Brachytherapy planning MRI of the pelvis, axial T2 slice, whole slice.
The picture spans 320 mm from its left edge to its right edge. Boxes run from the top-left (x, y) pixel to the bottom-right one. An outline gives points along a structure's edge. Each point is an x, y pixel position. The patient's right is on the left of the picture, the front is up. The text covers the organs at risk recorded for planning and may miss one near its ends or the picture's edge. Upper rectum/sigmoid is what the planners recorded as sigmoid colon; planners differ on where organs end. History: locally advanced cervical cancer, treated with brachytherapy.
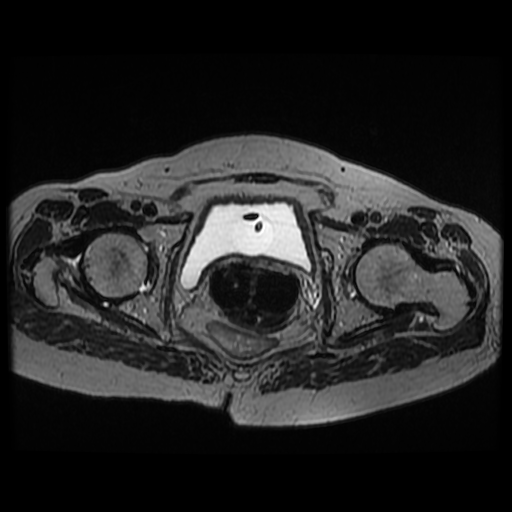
Level: about 1 cm below the center of the femoral heads. Organs at risk on this slice: the bladder and the rectum. The bladder and the rectum lie 24 mm apart at their closest.
Structures:
- Bladder: box (180, 195) to (315, 288)
- Rectum: box (208, 321) to (277, 358)